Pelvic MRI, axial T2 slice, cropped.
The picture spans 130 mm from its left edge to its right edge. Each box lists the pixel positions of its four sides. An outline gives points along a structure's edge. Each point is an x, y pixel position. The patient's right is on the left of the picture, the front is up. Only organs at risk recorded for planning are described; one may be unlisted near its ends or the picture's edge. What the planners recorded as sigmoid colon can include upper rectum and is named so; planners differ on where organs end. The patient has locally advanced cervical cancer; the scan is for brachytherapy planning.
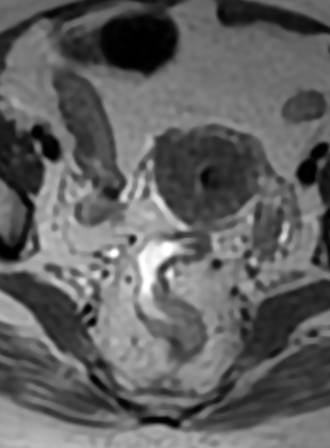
The upper rectum/sigmoid is seen across the midline.
On this image:
- Upper rectum/sigmoid: outline (159, 231) (202, 234) (210, 242) (206, 253) (174, 263) (167, 274) (167, 285) (204, 319) (202, 340) (197, 352) (189, 355) (178, 353) (148, 333) (133, 308) (136, 253) (142, 242)